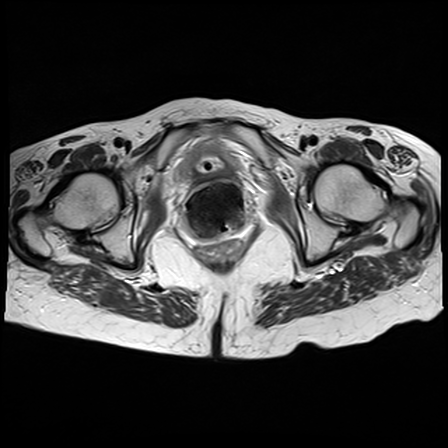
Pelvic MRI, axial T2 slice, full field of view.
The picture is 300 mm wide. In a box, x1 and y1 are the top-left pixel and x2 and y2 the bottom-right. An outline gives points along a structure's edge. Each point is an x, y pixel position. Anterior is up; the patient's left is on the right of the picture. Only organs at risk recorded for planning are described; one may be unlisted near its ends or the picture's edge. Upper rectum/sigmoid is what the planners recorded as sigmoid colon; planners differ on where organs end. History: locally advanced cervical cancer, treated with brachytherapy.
The slice passes about 1 cm below the center of the femoral heads. The rectum measures 36 x 22 mm (width x depth). A gap of 41 mm separates the urinary bladder from the rectum on this image.
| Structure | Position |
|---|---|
| urinary bladder | box x1=175 y1=150 x2=234 y2=180 |
| rectum | box x1=193 y1=239 x2=245 y2=271 |